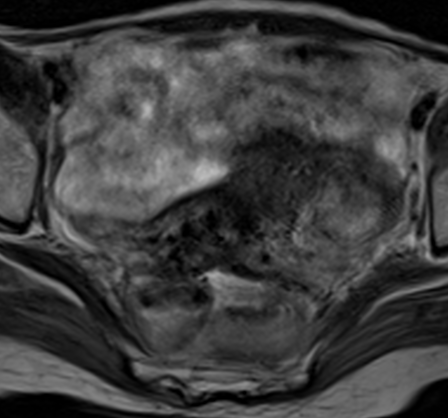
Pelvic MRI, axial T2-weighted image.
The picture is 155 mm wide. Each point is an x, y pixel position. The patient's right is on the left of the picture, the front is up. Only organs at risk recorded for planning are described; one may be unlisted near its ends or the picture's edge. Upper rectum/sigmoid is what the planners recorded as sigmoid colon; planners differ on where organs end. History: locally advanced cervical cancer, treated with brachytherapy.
The upper rectum/sigmoid is seen across the midline.
Positions:
- Upper rectum/sigmoid: (261, 334)